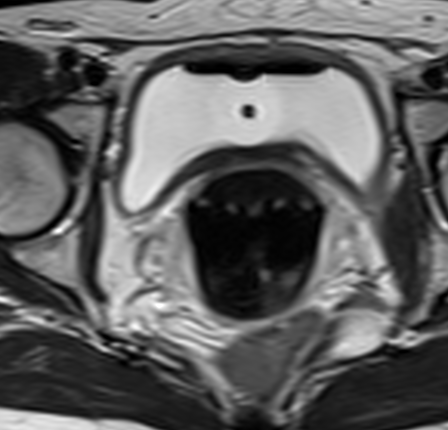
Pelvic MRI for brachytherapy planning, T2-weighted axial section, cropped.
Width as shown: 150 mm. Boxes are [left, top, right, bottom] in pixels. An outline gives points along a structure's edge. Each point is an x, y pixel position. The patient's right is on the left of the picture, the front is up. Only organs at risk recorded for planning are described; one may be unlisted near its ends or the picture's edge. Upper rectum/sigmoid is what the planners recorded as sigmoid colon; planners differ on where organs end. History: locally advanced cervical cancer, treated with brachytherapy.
Organs at risk on this slice: the bladder and the rectum. The bladder measures 9.0 x 5.6 cm (width x depth). The rectum is 3.4 x 3.0 cm in width and depth here.
[{"name": "bladder", "at": "outline 186,47 298,47 335,54 353,66 381,106 381,162 372,186 347,186 301,146 223,149 146,205 122,208 115,171 137,78 156,57"}, {"name": "rectum", "at": "outline 307,310 316,310 319,322 267,397 239,390 220,372 220,353 230,341 273,322 295,319"}]